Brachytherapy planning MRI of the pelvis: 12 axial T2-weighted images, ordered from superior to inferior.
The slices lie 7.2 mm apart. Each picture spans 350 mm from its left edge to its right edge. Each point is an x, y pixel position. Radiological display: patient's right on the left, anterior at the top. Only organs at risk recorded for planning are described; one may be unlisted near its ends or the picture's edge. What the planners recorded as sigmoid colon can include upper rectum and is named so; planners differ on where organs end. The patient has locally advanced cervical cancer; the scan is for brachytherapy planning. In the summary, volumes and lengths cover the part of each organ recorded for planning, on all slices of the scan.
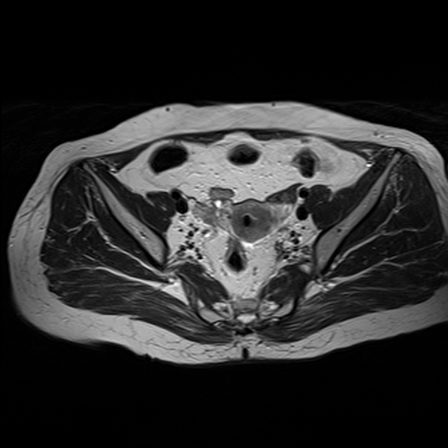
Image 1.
This image is taken about 5.5 cm cranial to the center of the femoral heads. Points: upper rectum/sigmoid (235, 259).
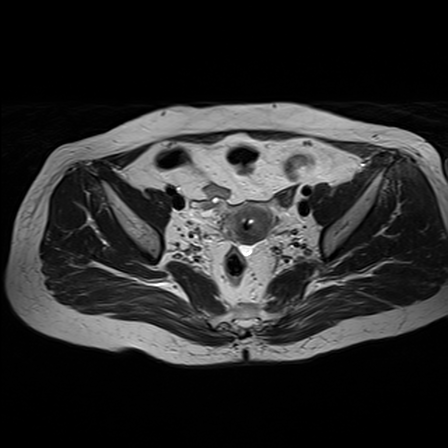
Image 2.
Level: about 5 cm cranial to the center of the femoral heads. Points: upper rectum/sigmoid (234, 265). The upper rectum/sigmoid is seen to the patient's right of the midline.
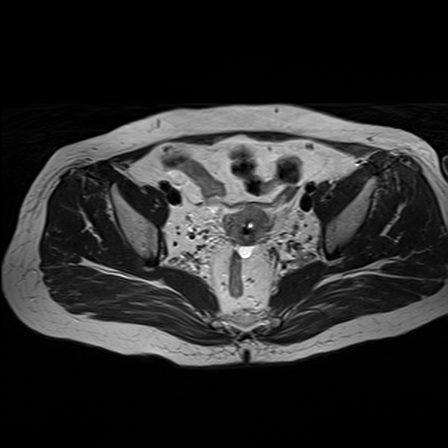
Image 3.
Level: about 4 cm above the center of the femoral heads. Points: upper rectum/sigmoid (235, 286). The upper rectum/sigmoid is seen to the patient's right of the midline.
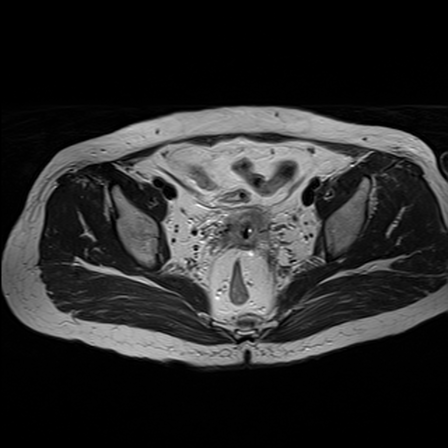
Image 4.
The slice passes about 3.5 cm cranial to the center of the femoral heads. Points: urinary bladder (242, 196), upper rectum/sigmoid (238, 291). The urinary bladder measures 2.6 x 1.2 cm (width x depth).
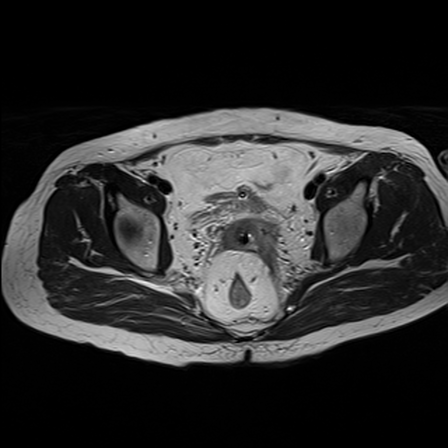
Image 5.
Level: about 2.5 cm above the center of the femoral heads. Points: urinary bladder (242, 199), rectum (240, 297).
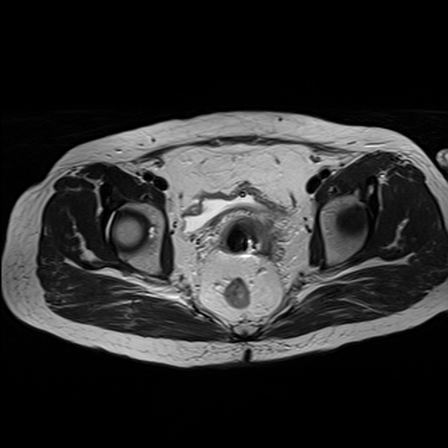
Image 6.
Level: about 2 cm above the center of the femoral heads. Points: urinary bladder (212, 206), rectum (237, 294), right femoral head (130, 230), left femoral head (349, 221). The urinary bladder is 8.1 x 4.3 cm in width and depth on this image.
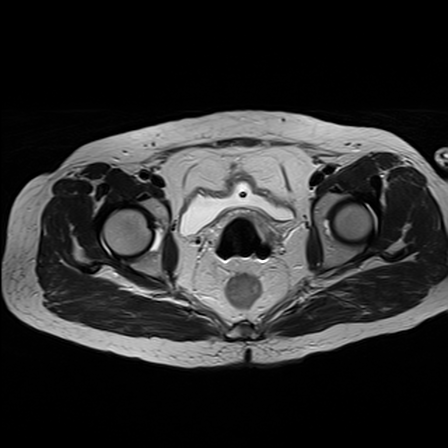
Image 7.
Level: about 1.5 cm above the center of the femoral heads. Points: urinary bladder (202, 206), rectum (242, 290), right femoral head (128, 231), left femoral head (353, 221). The rectum measures 3.1 x 3.0 cm (width x depth).
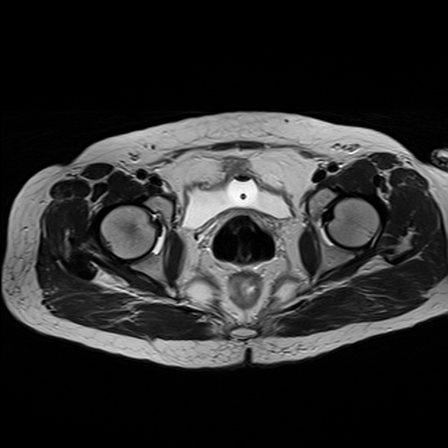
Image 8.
This image is taken about 0.5 cm above the center of the femoral heads. Points: urinary bladder (242, 189), rectum (244, 289), right femoral head (128, 231), left femoral head (354, 223).
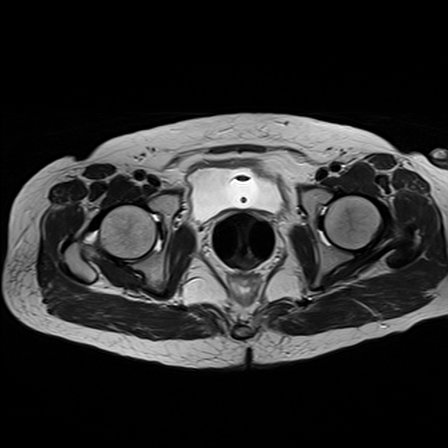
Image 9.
This image is taken near the center of the femoral heads. Points: urinary bladder (214, 186), rectum (244, 287), right femoral head (126, 233), left femoral head (352, 220). The urinary bladder is 8.2 x 5.0 cm in width and depth on this image.
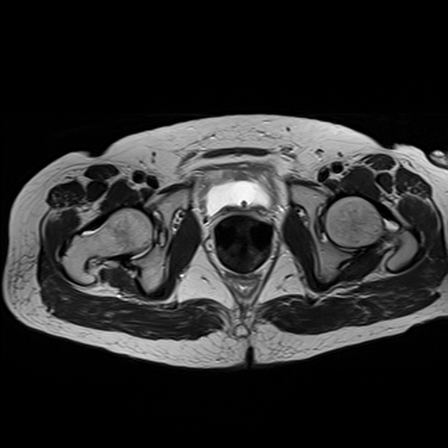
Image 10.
The slice passes about 1 cm caudal to the center of the femoral heads. Points: urinary bladder (231, 186), rectum (242, 286), left femoral head (352, 221).
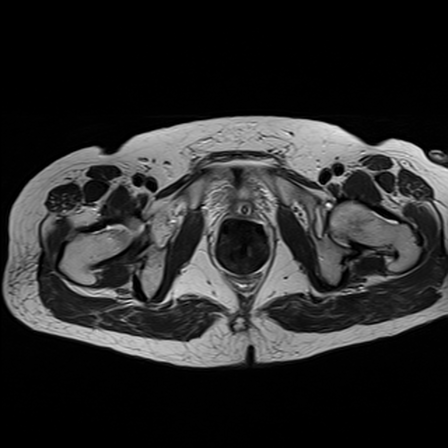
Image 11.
The slice passes about 1.5 cm caudal to the center of the femoral heads. Points: urinary bladder (242, 192), rectum (242, 283). The rectum is 3.0 x 1.4 cm in width and depth here.
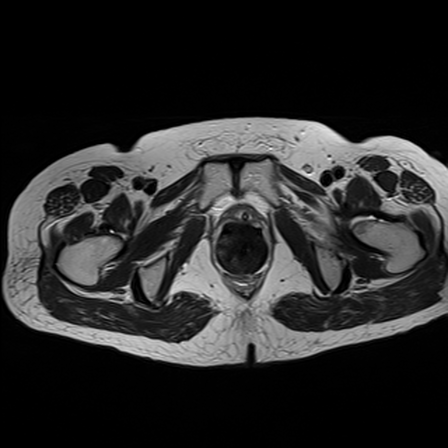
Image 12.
The slice passes about 2.5 cm caudal to the center of the femoral heads. Points: rectum (248, 286).
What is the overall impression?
Urinary bladder, as recorded: about 91 mL, 5.8 cm tall. The recorded part of the rectum is 5.4 cm tall, about 22 mL. Upper rectum/sigmoid, recorded part: about 11 mL over 3.2 cm in height. The rectum is deepest on image 8 (31 mm front to back). The femoral heads are widest near image 9.